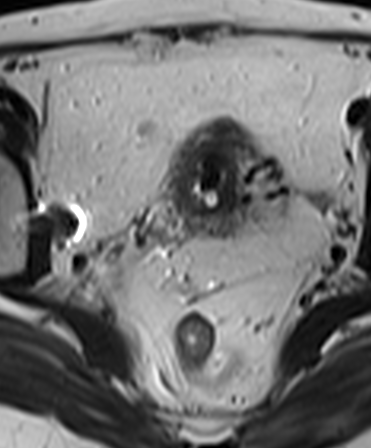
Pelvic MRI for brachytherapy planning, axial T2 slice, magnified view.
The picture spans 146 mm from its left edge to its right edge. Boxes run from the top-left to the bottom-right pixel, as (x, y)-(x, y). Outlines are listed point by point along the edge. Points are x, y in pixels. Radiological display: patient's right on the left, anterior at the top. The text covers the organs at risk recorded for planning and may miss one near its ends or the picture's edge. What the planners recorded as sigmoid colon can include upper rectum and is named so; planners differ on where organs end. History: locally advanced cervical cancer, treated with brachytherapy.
Organs at risk on this image: the urinary bladder and the rectum. The rectum is 16 x 24 mm in width and depth here.
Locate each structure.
The urinary bladder occupies box (137, 118)-(155, 136).
The rectum occupies outline (189, 313) (198, 313) (214, 329) (211, 351) (195, 370) (176, 361) (176, 322).